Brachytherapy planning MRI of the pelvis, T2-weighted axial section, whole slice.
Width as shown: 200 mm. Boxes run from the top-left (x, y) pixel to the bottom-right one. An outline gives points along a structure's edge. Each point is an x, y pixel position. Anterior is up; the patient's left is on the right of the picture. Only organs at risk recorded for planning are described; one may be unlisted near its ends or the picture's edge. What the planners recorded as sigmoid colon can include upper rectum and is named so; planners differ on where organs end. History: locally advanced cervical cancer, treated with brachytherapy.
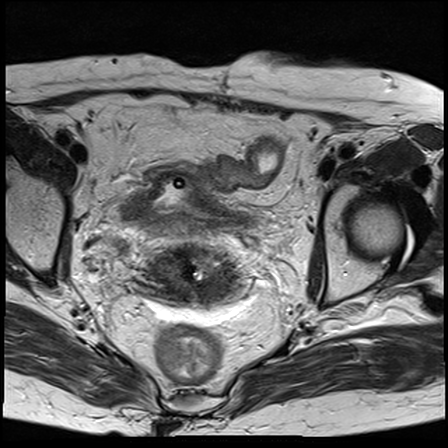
The slice passes about 1.5 cm above the center of the femoral heads. This slice includes the urinary bladder, the rectum and the left femoral head. The urinary bladder is 5.9 x 3.1 cm in width and depth on this image. The rectum is 3.1 x 2.6 cm in width and depth here.
Urinary bladder: box (122, 162) to (252, 231).
The rectum lies at box (154, 325) to (222, 381).
The left femoral head is seen at box (351, 200) to (401, 252).